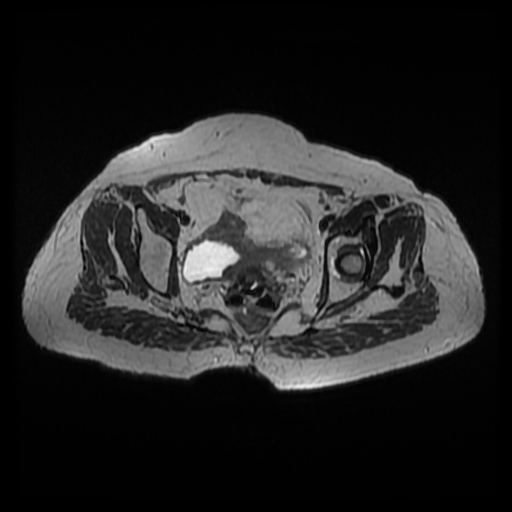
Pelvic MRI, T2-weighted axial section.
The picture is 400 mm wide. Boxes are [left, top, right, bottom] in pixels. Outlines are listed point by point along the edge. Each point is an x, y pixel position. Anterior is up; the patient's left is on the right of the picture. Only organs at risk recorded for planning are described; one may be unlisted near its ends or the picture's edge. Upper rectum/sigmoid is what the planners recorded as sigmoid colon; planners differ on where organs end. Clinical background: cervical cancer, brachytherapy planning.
The slice passes about 1.5 cm cranial to the center of the femoral heads. This slice includes the urinary bladder, the rectum and the left femoral head. The urinary bladder measures 101 x 58 mm (width x depth). The rectum is 27 x 17 mm in width and depth here. A gap of 29 mm separates the urinary bladder from the rectum on this image.
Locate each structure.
The urinary bladder lies at outline 225,209 244,222 246,232 257,243 280,245 301,241 309,247 309,257 290,269 264,260 250,260 233,267 217,280 186,280 182,260 187,245 194,237 215,225.
The rectum is seen at box [235, 311, 269, 332].
Left femoral head: box [338, 254, 361, 273].